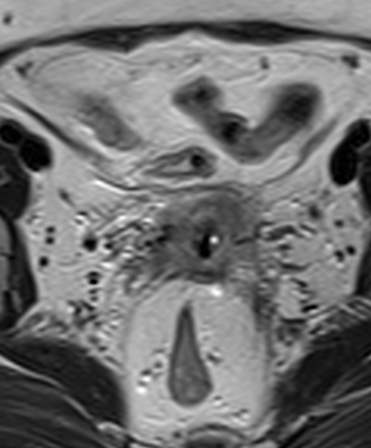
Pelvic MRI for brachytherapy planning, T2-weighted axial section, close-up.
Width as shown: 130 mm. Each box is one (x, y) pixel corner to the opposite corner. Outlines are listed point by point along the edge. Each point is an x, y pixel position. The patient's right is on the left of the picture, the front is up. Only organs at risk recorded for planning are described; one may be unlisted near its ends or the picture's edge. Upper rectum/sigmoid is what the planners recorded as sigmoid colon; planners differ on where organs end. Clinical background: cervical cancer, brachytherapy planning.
Organs at risk on this image: the urinary bladder and the upper rectum/sigmoid.
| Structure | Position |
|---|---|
| urinary bladder | box (147, 147) to (221, 180) |
| upper rectum/sigmoid | box (172, 306) to (208, 399) |